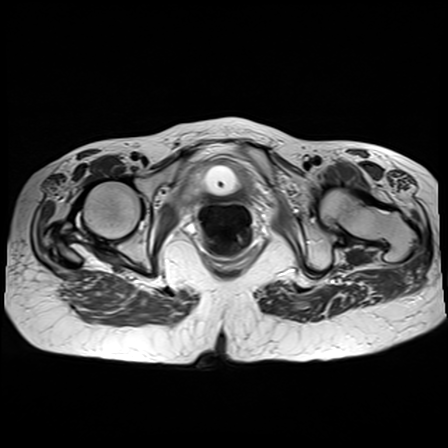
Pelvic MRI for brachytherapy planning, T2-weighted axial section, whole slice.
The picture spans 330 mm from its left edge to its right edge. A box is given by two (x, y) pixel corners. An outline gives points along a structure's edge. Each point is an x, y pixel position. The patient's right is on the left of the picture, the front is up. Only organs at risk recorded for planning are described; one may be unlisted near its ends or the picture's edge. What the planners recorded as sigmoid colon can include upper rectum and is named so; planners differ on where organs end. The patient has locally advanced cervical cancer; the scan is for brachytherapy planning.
The slice passes about 1 cm caudal to the center of the femoral heads. The bladder and the rectum lie 33 mm apart at their closest.
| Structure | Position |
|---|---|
| bladder | box (176, 158)-(251, 202) |
| rectum | outline (254, 244) (256, 244) (259, 247) (258, 254) (251, 262) (249, 266) (242, 273) (228, 277) (221, 277) (206, 268) (207, 263) (203, 259) (206, 255) (209, 255) (221, 263) (224, 263) (230, 259) (240, 259) (242, 258) (248, 254) (251, 247) |